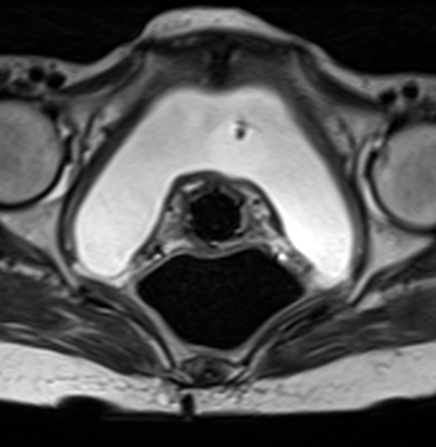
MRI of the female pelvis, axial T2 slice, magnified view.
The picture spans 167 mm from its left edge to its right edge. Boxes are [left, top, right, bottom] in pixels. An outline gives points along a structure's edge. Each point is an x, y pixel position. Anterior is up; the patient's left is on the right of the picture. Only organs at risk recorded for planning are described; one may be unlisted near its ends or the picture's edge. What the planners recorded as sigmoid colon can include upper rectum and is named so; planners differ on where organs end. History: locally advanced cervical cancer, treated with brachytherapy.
Organs at risk on this slice: the urinary bladder and the rectum. A gap of 5 mm separates the urinary bladder from the rectum on this image.
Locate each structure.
Urinary bladder: outline 208,46 258,46 271,54 362,190 367,235 354,266 339,281 316,281 253,180 218,170 195,170 182,177 162,198 145,243 114,273 89,278 64,258 66,200 132,99 162,71.
The rectum is seen at outline 245,245 276,251 301,281 303,293 233,351 203,349 172,336 134,291 140,273 175,253 228,253.